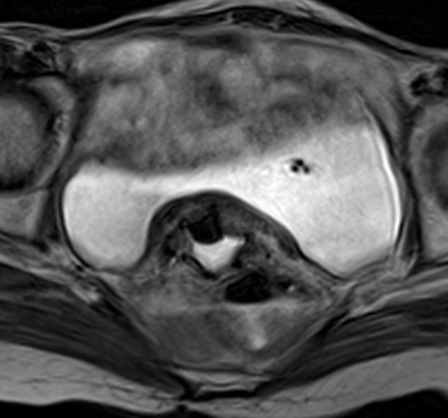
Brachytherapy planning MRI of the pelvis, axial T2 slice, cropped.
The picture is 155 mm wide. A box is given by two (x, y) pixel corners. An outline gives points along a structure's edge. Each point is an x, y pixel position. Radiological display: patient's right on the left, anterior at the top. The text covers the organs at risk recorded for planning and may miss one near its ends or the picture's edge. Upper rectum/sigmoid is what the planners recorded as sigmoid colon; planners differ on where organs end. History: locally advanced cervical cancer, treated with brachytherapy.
Organs at risk on this slice: the bladder and the upper rectum/sigmoid colon. The upper rectum/sigmoid colon is seen across the midline. The upper rectum/sigmoid colon lies 5 mm from the bladder.
The bladder lies at box (59, 118)-(401, 271).
The upper rectum/sigmoid colon lies at box (163, 272)-(330, 361).